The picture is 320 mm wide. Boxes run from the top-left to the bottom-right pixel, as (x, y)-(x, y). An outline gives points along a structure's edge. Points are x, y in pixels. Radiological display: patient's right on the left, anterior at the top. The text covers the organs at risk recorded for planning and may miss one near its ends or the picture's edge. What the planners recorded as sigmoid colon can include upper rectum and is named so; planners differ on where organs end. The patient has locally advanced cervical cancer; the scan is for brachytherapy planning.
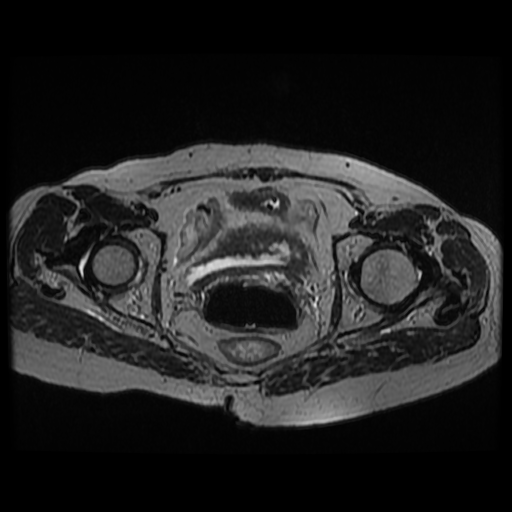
Pelvic MRI, T2-weighted axial section, whole slice.
Level: about 1 cm cranial to the center of the femoral heads. The rectum is 3.8 x 1.8 cm in width and depth here. This slice cuts the bladder in two places.
Bladder (part 1): outline (247, 225) (300, 236) (314, 255) (314, 269) (309, 278) (297, 280) (283, 272) (259, 269) (229, 274) (201, 291) (189, 290) (184, 283) (186, 268) (214, 250) (218, 239) (226, 233).
The bladder (part 2) occupies outline (265, 187) (272, 187) (289, 199) (290, 207) (284, 218) (255, 209) (242, 209) (228, 201) (230, 190) (250, 192).
Rectum: outline (228, 337) (257, 337) (272, 340) (278, 343) (278, 352) (257, 364) (238, 363) (229, 359) (219, 349) (220, 340).
The right femoral head occupies outline (108, 245) (122, 245) (129, 250) (134, 258) (133, 274) (126, 283) (120, 286) (112, 286) (101, 282) (94, 272) (95, 255) (101, 248).
The left femoral head lies at outline (382, 249) (400, 251) (408, 255) (414, 264) (414, 289) (404, 300) (382, 302) (368, 297) (361, 288) (362, 258).